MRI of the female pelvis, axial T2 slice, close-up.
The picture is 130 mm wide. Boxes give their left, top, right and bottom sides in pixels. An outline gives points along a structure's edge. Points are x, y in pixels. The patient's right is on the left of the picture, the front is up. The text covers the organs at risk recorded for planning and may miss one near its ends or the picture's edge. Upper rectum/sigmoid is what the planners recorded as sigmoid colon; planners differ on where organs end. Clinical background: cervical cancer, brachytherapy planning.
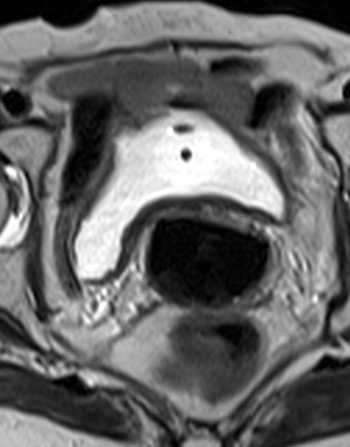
The urinary bladder is 79 x 67 mm in width and depth on this image.
On this image:
- Urinary bladder: outline (168, 101) (196, 104) (254, 148) (282, 176) (285, 210) (265, 215) (224, 196) (165, 196) (135, 224) (123, 263) (104, 279) (82, 279) (73, 271) (73, 232) (104, 182) (112, 143) (132, 118)
- Rectum: box left=153, top=312, right=261, bottom=397